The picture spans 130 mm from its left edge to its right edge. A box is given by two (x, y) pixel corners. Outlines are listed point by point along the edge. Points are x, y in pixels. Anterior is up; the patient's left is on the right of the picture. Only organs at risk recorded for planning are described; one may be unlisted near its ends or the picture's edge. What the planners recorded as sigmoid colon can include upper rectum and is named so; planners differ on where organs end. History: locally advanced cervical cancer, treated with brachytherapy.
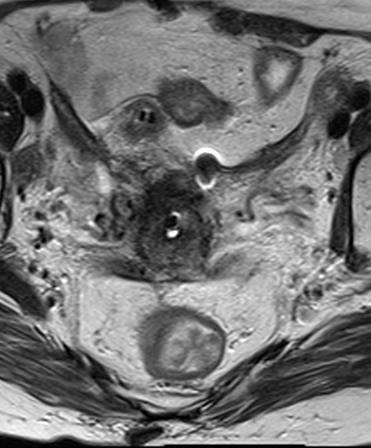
Pelvic MRI, axial T2-weighted image.
This slice includes the urinary bladder and the rectum. The urinary bladder is 16 x 14 mm in width and depth on this image.
[{"name": "urinary bladder", "at": "box (120, 102)-(165, 142)"}, {"name": "rectum", "at": "box (139, 307)-(220, 379)"}]